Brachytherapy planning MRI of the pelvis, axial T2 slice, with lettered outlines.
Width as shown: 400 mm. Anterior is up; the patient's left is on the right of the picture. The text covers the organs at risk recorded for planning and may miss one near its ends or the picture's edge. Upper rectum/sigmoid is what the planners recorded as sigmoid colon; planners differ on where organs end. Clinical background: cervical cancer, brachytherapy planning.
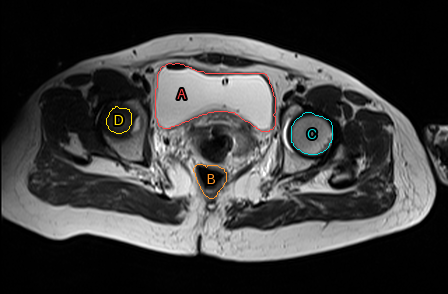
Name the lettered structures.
A: urinary bladder
B: rectum
C: left femoral head
D: right femoral head
Level: about 1 cm cranial to the center of the femoral heads. A gap of 39 mm separates the urinary bladder from the rectum on this image.